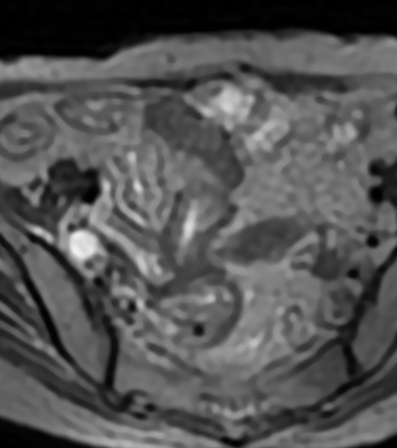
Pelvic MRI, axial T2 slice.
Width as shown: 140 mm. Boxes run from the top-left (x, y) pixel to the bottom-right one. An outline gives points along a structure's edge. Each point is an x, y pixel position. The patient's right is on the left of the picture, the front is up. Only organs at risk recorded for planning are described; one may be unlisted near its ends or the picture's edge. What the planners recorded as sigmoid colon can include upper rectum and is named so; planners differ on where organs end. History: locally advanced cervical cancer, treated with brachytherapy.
The upper rectum/sigmoid colon is seen to the patient's right of the midline.
Positions:
- Upper rectum/sigmoid colon: outline 196,187 211,187 232,204 227,221 204,240 204,250 232,286 236,309 204,341 190,339 154,307 158,288 175,278 160,255 162,227 179,198